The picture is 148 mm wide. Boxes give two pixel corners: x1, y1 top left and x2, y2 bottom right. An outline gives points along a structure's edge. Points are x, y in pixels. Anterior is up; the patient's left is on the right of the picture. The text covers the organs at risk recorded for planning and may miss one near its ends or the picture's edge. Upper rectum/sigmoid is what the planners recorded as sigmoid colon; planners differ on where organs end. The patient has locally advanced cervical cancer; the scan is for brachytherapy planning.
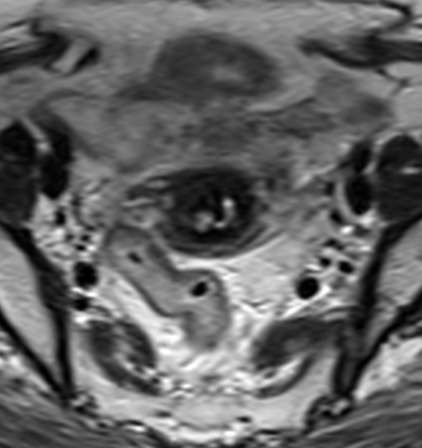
Pelvic MRI for brachytherapy planning, T2-weighted axial section.
The urinary bladder is 54 x 24 mm in width and depth on this image.
Structures:
- Urinary bladder: box x1=118 y1=35 x2=269 y2=102
- Upper rectum/sigmoid: box x1=103 y1=223 x2=228 y2=349